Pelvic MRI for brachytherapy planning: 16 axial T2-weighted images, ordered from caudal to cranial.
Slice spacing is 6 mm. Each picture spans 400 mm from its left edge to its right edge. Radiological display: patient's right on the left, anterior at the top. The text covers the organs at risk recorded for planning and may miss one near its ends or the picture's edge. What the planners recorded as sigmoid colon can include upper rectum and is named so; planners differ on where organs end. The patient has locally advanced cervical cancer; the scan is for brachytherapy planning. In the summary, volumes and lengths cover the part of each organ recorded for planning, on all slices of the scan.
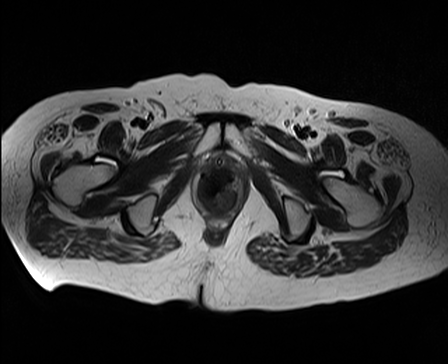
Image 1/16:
Level: about 2.5 cm caudal to the center of the femoral heads. Organs at risk on this image: the rectum.
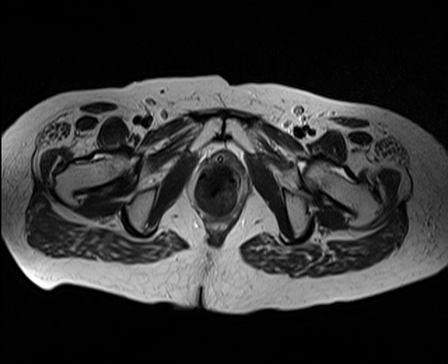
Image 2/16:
Level: about 2 cm caudal to the center of the femoral heads. Organs at risk on this image: the rectum. The rectum is 20 x 11 mm in width and depth here.
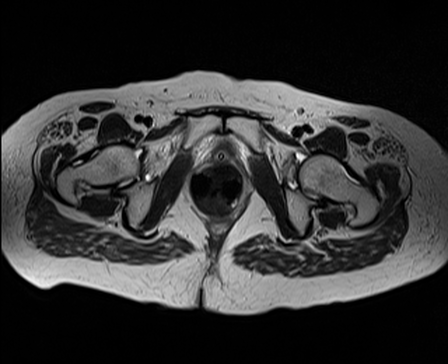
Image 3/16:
This image is taken about 1.5 cm below the center of the femoral heads. This slice includes the rectum.
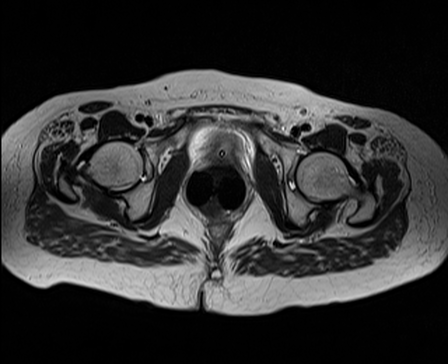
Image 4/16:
This image is taken about 1 cm caudal to the center of the femoral heads. This slice includes the urinary bladder and the rectum.
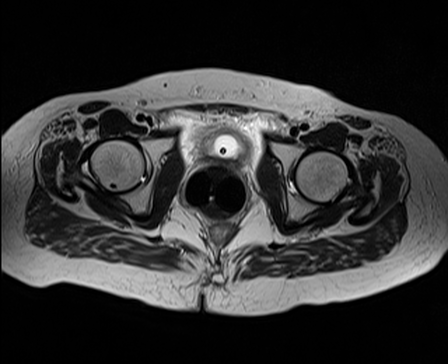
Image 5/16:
Level: near the widest part of the femoral heads. This slice includes the urinary bladder, the rectum and both femoral heads. The rectum is 21 x 20 mm in width and depth here.
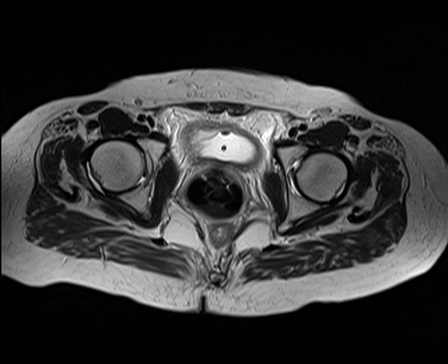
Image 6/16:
The slice passes near the widest part of the femoral heads. Organs at risk on this slice: the urinary bladder, the rectum and both femoral heads. The rectum measures 22 x 21 mm (width x depth).
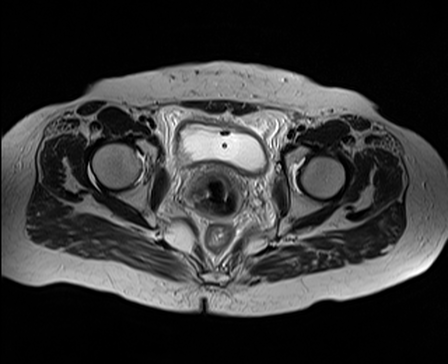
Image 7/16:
This image is taken about 1 cm cranial to the center of the femoral heads. Organs at risk on this slice: the urinary bladder, the rectum and both femoral heads. The rectum is 28 x 29 mm in width and depth here.
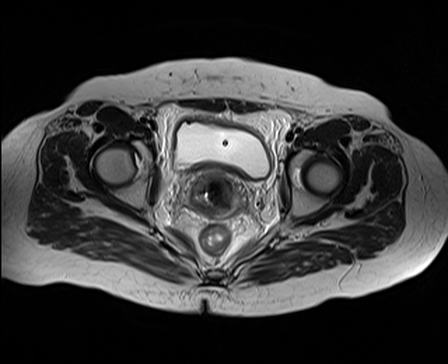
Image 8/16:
Level: about 1.5 cm cranial to the center of the femoral heads. Organs at risk on this image: the urinary bladder, the rectum and both femoral heads.
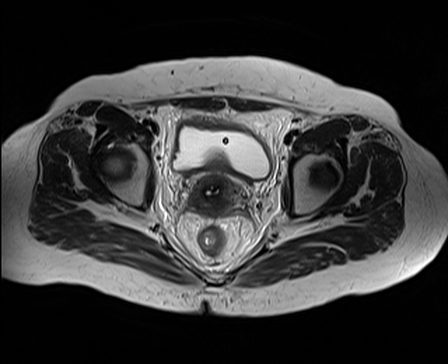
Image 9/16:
The slice passes about 2 cm cranial to the center of the femoral heads. This slice includes the urinary bladder, the rectum and the right femoral head.
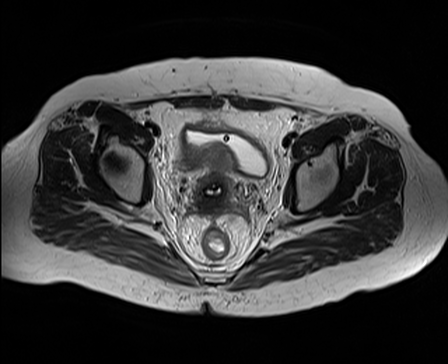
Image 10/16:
The slice passes about 2.5 cm cranial to the center of the femoral heads. Organs at risk on this slice: the urinary bladder and the rectum.
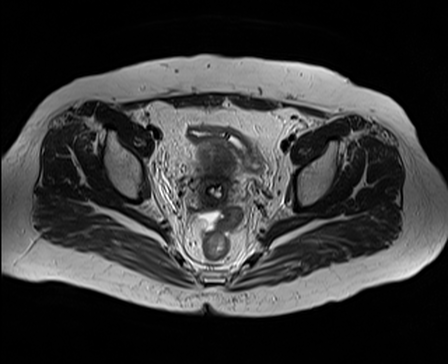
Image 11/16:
This image is taken about 3.5 cm cranial to the center of the femoral heads. This slice includes the urinary bladder and the upper rectum/sigmoid. The upper rectum/sigmoid lies across the midline.
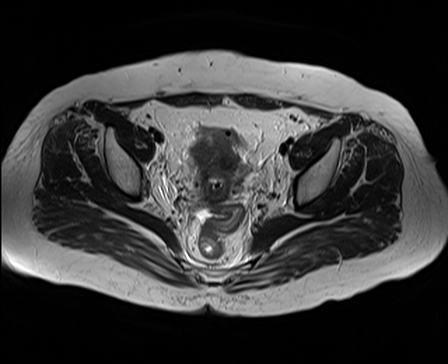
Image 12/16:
The slice passes about 4 cm above the center of the femoral heads. Organs at risk on this slice: the urinary bladder and the upper rectum/sigmoid. The upper rectum/sigmoid is seen across the midline.
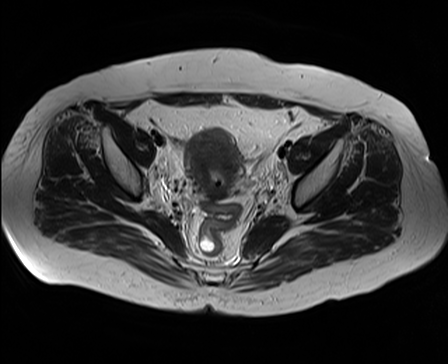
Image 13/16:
Level: about 4.5 cm above the center of the femoral heads. Organs at risk on this image: the upper rectum/sigmoid. The upper rectum/sigmoid is seen across the midline.
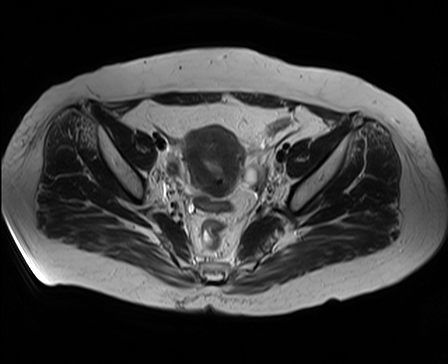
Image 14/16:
The slice passes about 5 cm above the center of the femoral heads. Organs at risk on this image: the upper rectum/sigmoid. This slice cuts the upper rectum/sigmoid in two places.
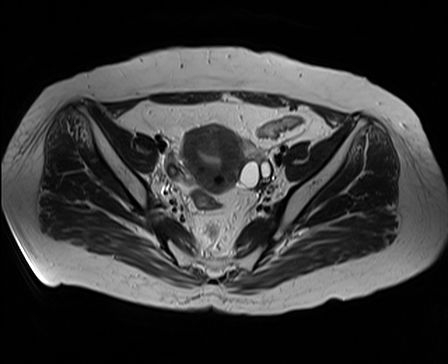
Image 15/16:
Level: about 5.5 cm above the center of the femoral heads. Organs at risk on this image: the upper rectum/sigmoid. The upper rectum/sigmoid lies to the patient's right of the midline.
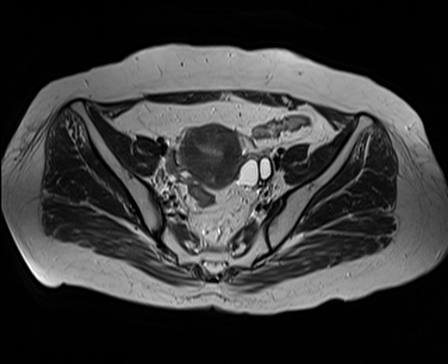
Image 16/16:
This image is taken about 6.5 cm cranial to the center of the femoral heads. Organs at risk on this image: the upper rectum/sigmoid. The upper rectum/sigmoid is seen to the patient's right of the midline.
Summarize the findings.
- The urinary bladder takes up about 106 mL and is 5.1 cm tall as recorded.
- Rectum, recorded part: about 24 mL over 6.3 cm.
- Upper rectum/sigmoid, recorded part: about 28 mL over 3.3 cm in height.
- The rectum is deepest on image 8 (30 mm front to back).
- The femoral heads are widest near image 5.